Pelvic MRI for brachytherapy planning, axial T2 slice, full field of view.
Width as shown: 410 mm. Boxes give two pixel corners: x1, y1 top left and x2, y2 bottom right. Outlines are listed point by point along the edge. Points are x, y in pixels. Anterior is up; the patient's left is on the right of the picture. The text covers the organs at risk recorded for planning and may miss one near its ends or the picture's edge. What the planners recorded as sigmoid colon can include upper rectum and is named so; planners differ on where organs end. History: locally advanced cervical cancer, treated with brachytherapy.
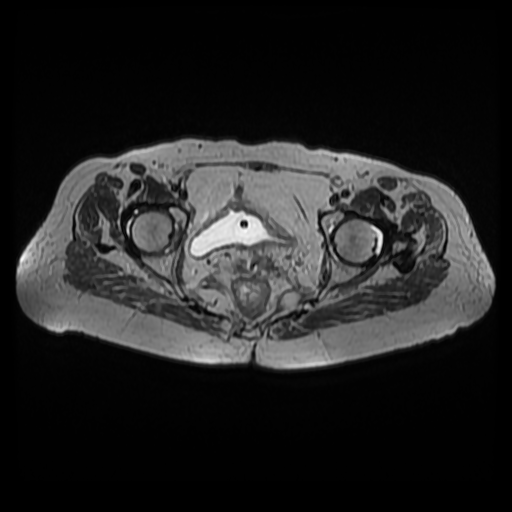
This image is taken about 0.5 cm cranial to the center of the femoral heads. The bladder measures 86 x 63 mm (width x depth). A gap of 24 mm separates the bladder from the rectum on this image.
[{"name": "bladder", "at": "outline 240,179 245,187 243,201 248,207 279,224 296,238 296,243 225,247 203,257 191,255 190,244 195,230 223,206"}, {"name": "rectum", "at": "outline 241,276 262,278 268,281 271,287 271,293 265,308 262,314 258,316 247,315 240,308 234,297 232,281"}, {"name": "right femoral head", "at": "outline 152,211 161,211 167,214 171,219 171,227 168,239 161,250 157,253 146,253 136,247 133,241 133,231 136,219"}, {"name": "left femoral head", "at": "outline 354,219 366,221 375,230 375,242 370,255 358,263 352,263 342,256 335,244 338,228"}]